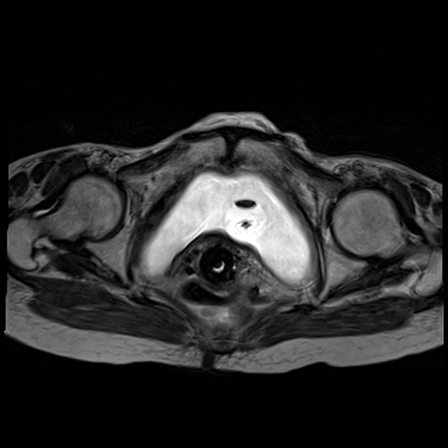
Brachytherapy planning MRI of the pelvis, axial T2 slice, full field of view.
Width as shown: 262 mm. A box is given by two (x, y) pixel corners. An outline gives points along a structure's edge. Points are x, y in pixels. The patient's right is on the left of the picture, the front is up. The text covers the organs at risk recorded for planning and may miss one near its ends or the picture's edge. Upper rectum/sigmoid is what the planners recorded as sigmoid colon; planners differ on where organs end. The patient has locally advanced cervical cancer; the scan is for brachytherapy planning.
This image is taken about 0.5 cm below the center of the femoral heads. Organs at risk on this image: the urinary bladder, the rectum and the left femoral head. The urinary bladder is 106 x 70 mm in width and depth on this image. The rectum is 56 x 32 mm in width and depth here. The urinary bladder and the rectum lie 7 mm apart at their closest.
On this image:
- Urinary bladder: outline (200, 168) (269, 170) (294, 192) (317, 238) (317, 268) (307, 282) (283, 286) (245, 244) (220, 233) (195, 238) (164, 283) (146, 283) (139, 277) (136, 255) (150, 221) (167, 195)
- Rectum: outline (189, 276) (195, 276) (210, 291) (220, 296) (234, 296) (242, 293) (249, 286) (258, 286) (270, 297) (270, 305) (255, 318) (234, 329) (210, 326) (177, 298) (181, 283)
- Left femoral head: outline (356, 189) (381, 195) (399, 217) (396, 235) (377, 254) (349, 254) (333, 231) (336, 206)